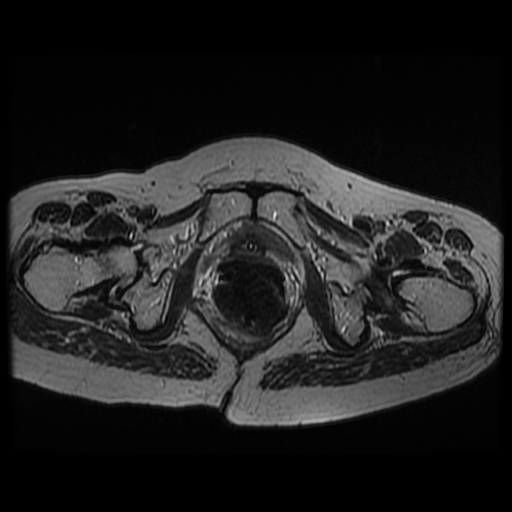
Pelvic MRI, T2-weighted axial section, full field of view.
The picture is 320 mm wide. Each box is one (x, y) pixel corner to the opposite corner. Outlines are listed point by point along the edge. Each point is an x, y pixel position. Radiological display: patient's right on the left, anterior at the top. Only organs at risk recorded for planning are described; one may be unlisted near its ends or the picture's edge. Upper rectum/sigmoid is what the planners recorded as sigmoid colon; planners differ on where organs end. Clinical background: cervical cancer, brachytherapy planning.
This image is taken about 2 cm below the center of the femoral heads. The bladder is 43 x 21 mm in width and depth on this image. The rectum measures 31 x 16 mm (width x depth).
The bladder occupies outline 247,224 261,225 283,237 292,245 292,254 286,256 273,248 259,243 250,243 239,248 227,247 225,244 226,239 236,230.
The rectum occupies outline 220,319 224,319 245,330 260,332 263,334 264,339 260,343 249,343 235,339 217,328 216,323.